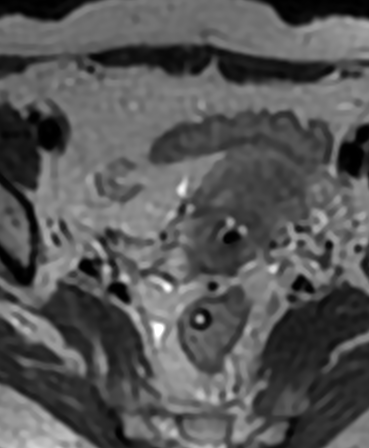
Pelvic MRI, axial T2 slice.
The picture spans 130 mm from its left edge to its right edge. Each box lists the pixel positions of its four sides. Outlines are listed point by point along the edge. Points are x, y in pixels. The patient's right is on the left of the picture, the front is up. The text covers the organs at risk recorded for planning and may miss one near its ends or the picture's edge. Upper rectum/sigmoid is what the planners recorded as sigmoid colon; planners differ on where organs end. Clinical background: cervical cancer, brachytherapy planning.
Organs at risk on this slice: the upper rectum/sigmoid colon. The upper rectum/sigmoid colon lies across the midline.
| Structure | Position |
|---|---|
| upper rectum/sigmoid colon | box left=178, top=284, right=251, bottom=371 |